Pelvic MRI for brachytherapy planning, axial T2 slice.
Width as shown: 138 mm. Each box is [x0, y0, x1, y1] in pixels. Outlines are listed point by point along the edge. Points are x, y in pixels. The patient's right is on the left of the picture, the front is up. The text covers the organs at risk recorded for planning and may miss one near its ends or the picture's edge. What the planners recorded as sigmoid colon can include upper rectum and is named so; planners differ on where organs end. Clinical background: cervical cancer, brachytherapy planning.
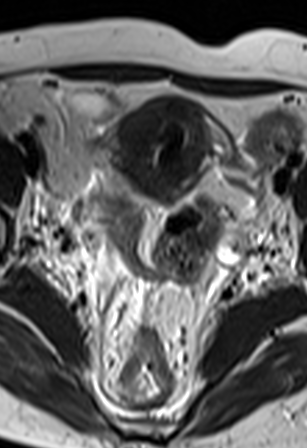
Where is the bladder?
Box [67, 89, 113, 116].
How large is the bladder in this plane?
The bladder is 21 x 12 mm in width and depth on this image.
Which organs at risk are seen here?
Organs at risk on this slice: the bladder and the upper rectum/sigmoid colon.
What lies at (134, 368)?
Upper rectum/sigmoid colon.